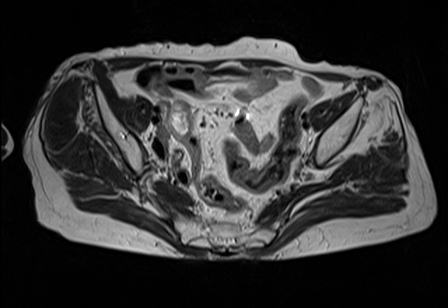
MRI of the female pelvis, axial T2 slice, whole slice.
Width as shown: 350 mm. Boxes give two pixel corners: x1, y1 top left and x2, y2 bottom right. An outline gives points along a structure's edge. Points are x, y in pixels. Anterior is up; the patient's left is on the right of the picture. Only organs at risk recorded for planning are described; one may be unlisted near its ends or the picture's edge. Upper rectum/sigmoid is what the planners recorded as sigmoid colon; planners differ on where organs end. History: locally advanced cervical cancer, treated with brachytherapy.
This image is taken about 5 cm above the center of the femoral heads. Organs at risk on this image: the upper rectum/sigmoid colon.
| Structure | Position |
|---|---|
| upper rectum/sigmoid colon | outline 209,175 213,175 235,196 242,198 245,206 241,210 230,210 207,205 199,195 198,188 199,182 |